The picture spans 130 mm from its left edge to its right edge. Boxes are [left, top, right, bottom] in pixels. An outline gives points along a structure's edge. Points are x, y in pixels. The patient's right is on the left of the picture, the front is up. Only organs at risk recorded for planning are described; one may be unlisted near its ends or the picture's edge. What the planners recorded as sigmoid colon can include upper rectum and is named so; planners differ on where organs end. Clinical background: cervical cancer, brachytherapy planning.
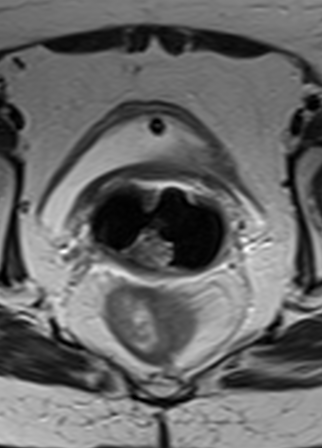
Pelvic MRI for brachytherapy planning, T2-weighted axial section.
Organs at risk on this image: the bladder and the rectum.
The bladder lies at outline 132,98 188,109 227,151 264,219 256,225 209,175 172,161 140,161 98,175 82,190 64,230 48,238 38,225 43,190 75,146 111,109.
The rectum lies at box [105, 284, 194, 365].